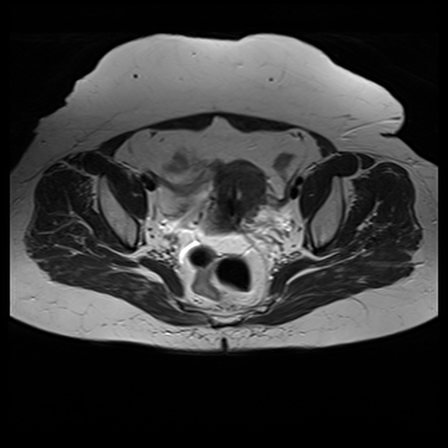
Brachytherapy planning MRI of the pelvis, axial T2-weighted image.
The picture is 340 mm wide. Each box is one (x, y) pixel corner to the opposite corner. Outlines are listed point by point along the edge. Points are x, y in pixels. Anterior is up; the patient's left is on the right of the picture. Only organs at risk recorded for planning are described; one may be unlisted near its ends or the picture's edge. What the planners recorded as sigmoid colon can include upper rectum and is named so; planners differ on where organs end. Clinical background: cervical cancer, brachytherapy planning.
This image is taken about 4 cm above the center of the femoral heads. This slice includes the upper rectum/sigmoid colon. The upper rectum/sigmoid colon is seen across the midline.
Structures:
- Upper rectum/sigmoid colon: box (189, 244) to (257, 300)